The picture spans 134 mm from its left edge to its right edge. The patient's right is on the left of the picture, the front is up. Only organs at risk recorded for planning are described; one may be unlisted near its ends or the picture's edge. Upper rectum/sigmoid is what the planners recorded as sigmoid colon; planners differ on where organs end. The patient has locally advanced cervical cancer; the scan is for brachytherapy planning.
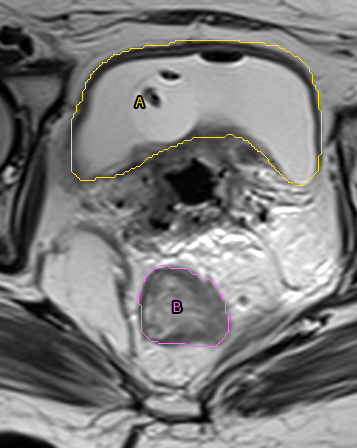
Pelvic MRI for brachytherapy planning, T2-weighted axial section, with some structures outlined and lettered.
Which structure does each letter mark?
A: bladder
B: rectum
The bladder is 95 x 55 mm in width and depth on this image.